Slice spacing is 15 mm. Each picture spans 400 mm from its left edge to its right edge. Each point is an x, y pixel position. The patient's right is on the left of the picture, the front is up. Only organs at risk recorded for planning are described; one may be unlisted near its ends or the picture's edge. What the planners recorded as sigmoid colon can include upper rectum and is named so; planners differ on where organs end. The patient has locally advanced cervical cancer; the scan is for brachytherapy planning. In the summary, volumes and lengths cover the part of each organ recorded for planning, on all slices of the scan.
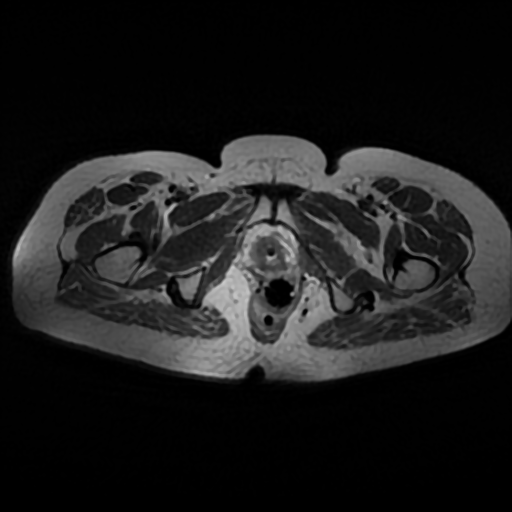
MRI of the female pelvis: 7 axial T2 slices, inferior to superior.
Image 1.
The slice passes about 4 cm below the center of the femoral heads. Points: urinary bladder (266, 245).
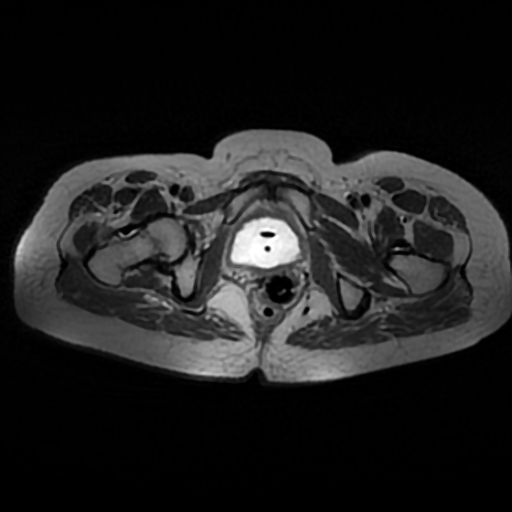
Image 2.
Level: about 2.5 cm caudal to the center of the femoral heads. Points: urinary bladder (264, 241), rectum (268, 313). The urinary bladder measures 63 x 49 mm (width x depth).
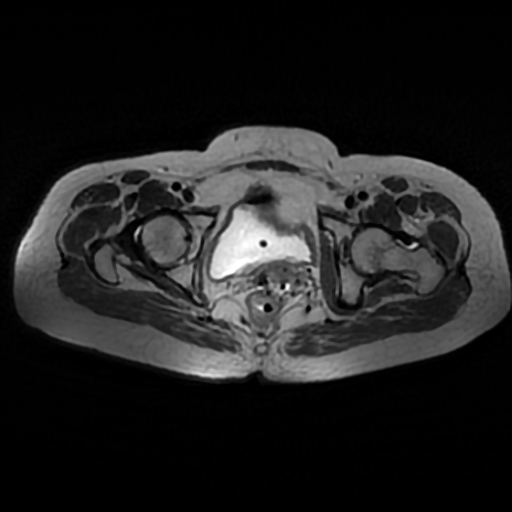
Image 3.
This image is taken about 1 cm below the center of the femoral heads. Points: urinary bladder (253, 235), rectum (262, 305), right femoral head (163, 237).
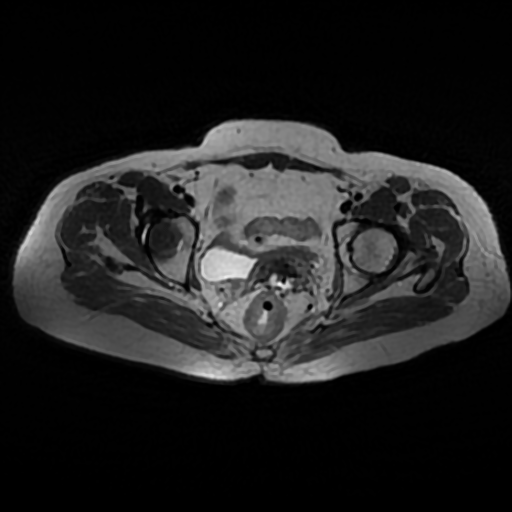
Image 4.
This image is taken about 0.5 cm above the center of the femoral heads. Points: urinary bladder (220, 261), rectum (265, 318), left femoral head (374, 250). The rectum is 34 x 39 mm in width and depth here.
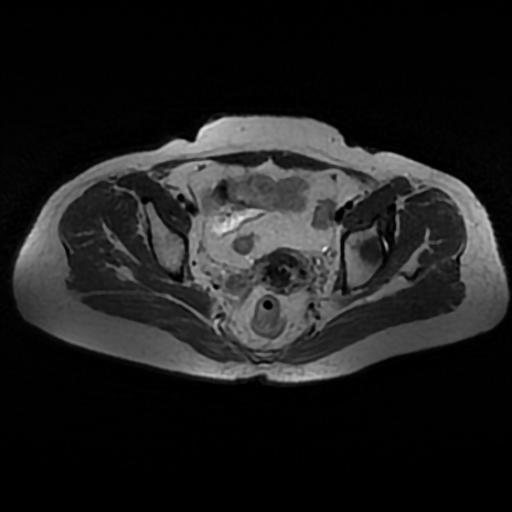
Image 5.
The slice passes about 2 cm above the center of the femoral heads. Points: rectum (265, 322).
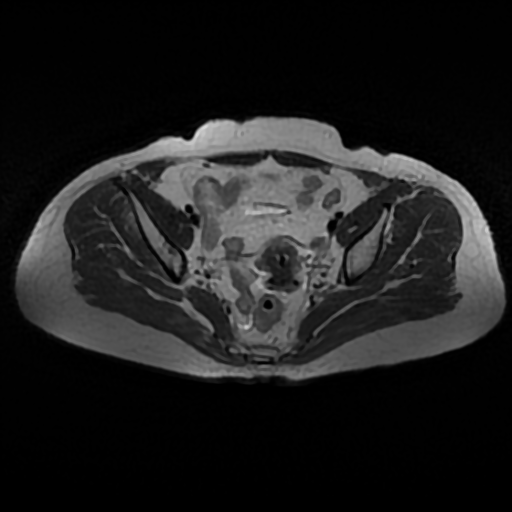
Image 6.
This image is taken about 3.5 cm cranial to the center of the femoral heads. Points: upper rectum/sigmoid colon (268, 310). The upper rectum/sigmoid colon lies across the midline.
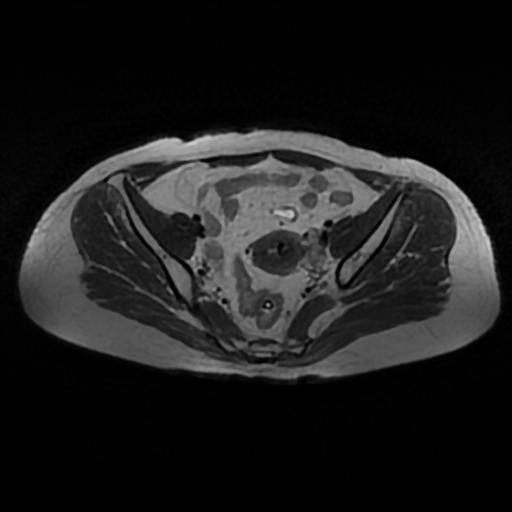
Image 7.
This image is taken about 5 cm cranial to the center of the femoral heads. Points: upper rectum/sigmoid colon (264, 303). The upper rectum/sigmoid colon is seen across the midline.
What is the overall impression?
- The urinary bladder takes up about 120 mL and is 6.0 cm tall as recorded.
- The recorded part of the rectum is 6.5 cm tall, about 40 mL.
- Upper rectum/sigmoid colon, recorded part: about 29 mL over 2.5 cm in height.
- The rectum is deepest on image 4 (39 mm front to back).